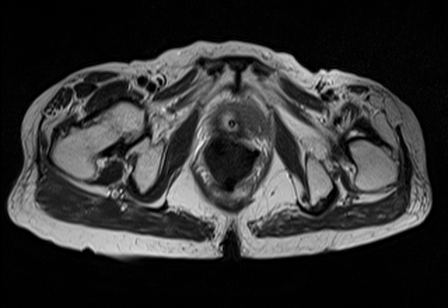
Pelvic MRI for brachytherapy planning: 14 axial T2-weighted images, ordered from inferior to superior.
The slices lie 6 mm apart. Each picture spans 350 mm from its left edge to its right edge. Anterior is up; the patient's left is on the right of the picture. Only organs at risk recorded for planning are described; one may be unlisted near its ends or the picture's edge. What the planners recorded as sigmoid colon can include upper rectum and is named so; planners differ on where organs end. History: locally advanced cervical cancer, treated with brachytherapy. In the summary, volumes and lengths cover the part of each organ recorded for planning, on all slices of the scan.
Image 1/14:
This image is taken about 2 cm caudal to the center of the femoral heads. Organs at risk on this image: the urinary bladder and the rectum.
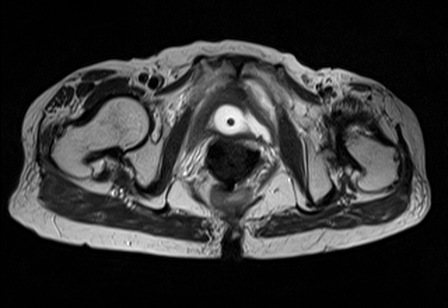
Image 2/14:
The slice passes about 1.5 cm below the center of the femoral heads. Organs at risk on this slice: the urinary bladder and the rectum. The urinary bladder is 6.7 x 5.4 cm in width and depth on this image. The rectum is 3.2 x 2.0 cm in width and depth here.
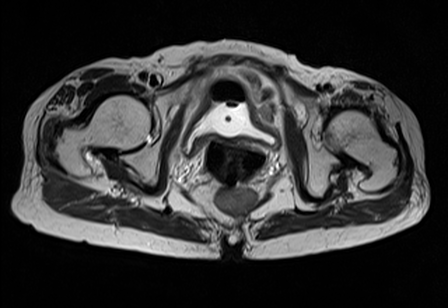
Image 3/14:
Level: about 1 cm caudal to the center of the femoral heads. This slice includes the urinary bladder and the rectum. The rectum measures 3.2 x 2.2 cm (width x depth). A gap of 36 mm separates the urinary bladder from the rectum on this image.
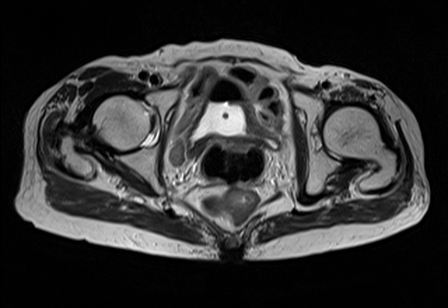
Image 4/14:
Level: near the widest part of the femoral heads. This slice includes the urinary bladder, the rectum and the right femoral head.
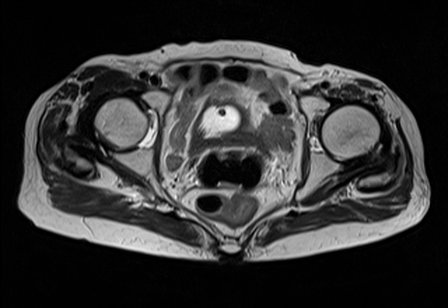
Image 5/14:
This image is taken near the widest part of the femoral heads. Organs at risk on this image: the urinary bladder, the rectum and both femoral heads.
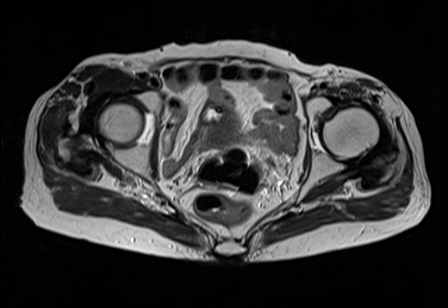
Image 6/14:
Level: about 1 cm cranial to the center of the femoral heads. This slice includes the urinary bladder, the rectum and both femoral heads.
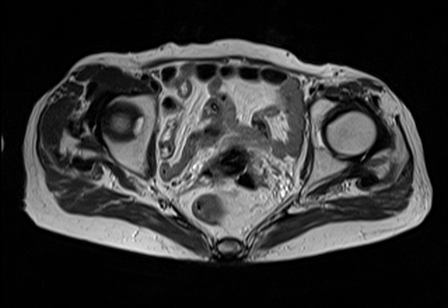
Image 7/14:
Level: about 1.5 cm cranial to the center of the femoral heads. This slice includes the urinary bladder, the rectum and both femoral heads.
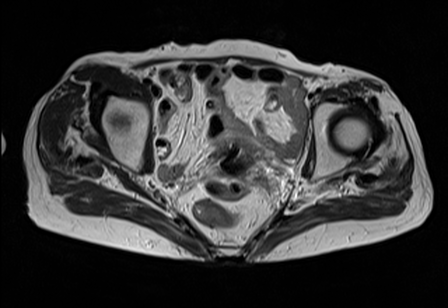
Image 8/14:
This image is taken about 2 cm cranial to the center of the femoral heads. Organs at risk on this slice: the urinary bladder, the rectum and the left femoral head.
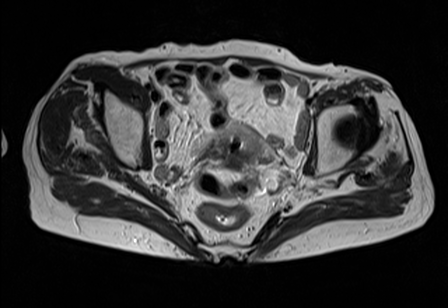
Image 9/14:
Level: about 2.5 cm above the center of the femoral heads. Organs at risk on this slice: the rectum.
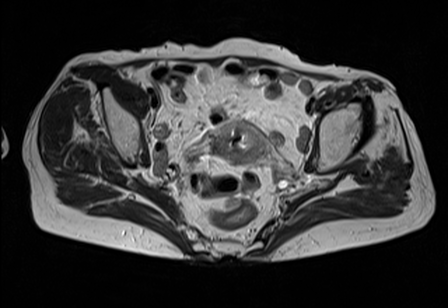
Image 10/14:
Level: about 3 cm above the center of the femoral heads. Organs at risk on this slice: the upper rectum/sigmoid colon. The upper rectum/sigmoid colon is seen across the midline.
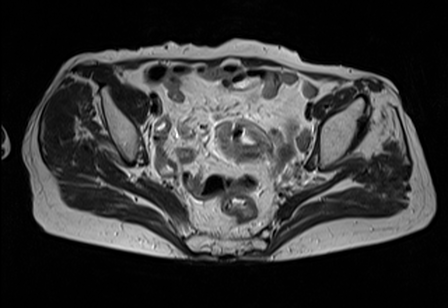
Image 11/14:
Level: about 4 cm above the center of the femoral heads. This slice includes the upper rectum/sigmoid colon. The upper rectum/sigmoid colon is seen across the midline.
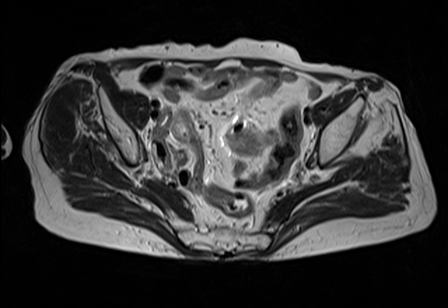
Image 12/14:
This image is taken about 4.5 cm cranial to the center of the femoral heads. Organs at risk on this image: the upper rectum/sigmoid colon. The upper rectum/sigmoid colon lies across the midline.
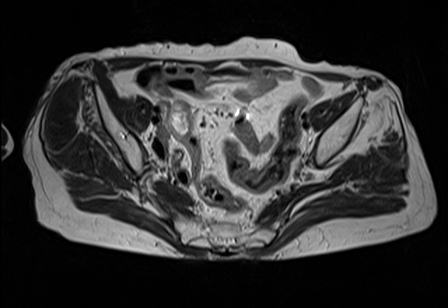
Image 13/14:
Level: about 5 cm above the center of the femoral heads. Organs at risk on this slice: the upper rectum/sigmoid colon.
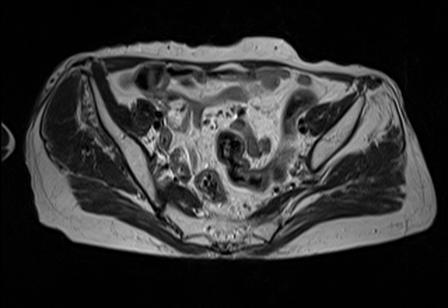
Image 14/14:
Level: about 5.5 cm cranial to the center of the femoral heads. Organs at risk on this image: the upper rectum/sigmoid colon. The upper rectum/sigmoid colon is seen to the patient's right of the midline.
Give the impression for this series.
- The urinary bladder takes up about 53 mL and is 4.8 cm tall as recorded.
- Rectum, recorded part: about 37 mL over 5.4 cm.
- Upper rectum/sigmoid colon, recorded part: about 30 mL over 3.3 cm in height.
- The rectum is deepest on image 4 (31 mm front to back).
- The femoral heads are widest near image 5.